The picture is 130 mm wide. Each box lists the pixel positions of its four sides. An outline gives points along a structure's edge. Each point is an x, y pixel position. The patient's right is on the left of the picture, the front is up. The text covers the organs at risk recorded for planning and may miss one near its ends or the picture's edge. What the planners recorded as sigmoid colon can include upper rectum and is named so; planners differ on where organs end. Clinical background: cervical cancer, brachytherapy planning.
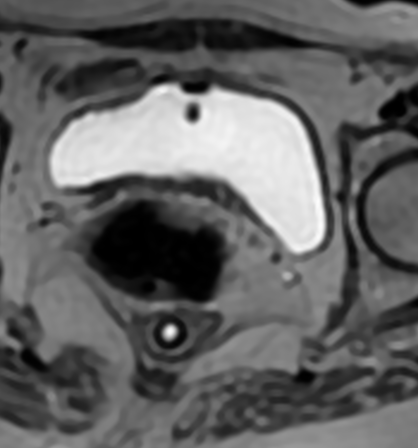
Pelvic MRI, axial T2-weighted image, close-up.
This slice includes the urinary bladder and the rectum. The urinary bladder measures 9.0 x 5.9 cm (width x depth). The rectum measures 2.7 x 1.6 cm (width x depth). The urinary bladder and the rectum lie 29 mm apart at their closest.
The urinary bladder lies at outline (163, 68) (185, 77) (216, 75) (304, 111) (330, 213) (314, 252) (287, 252) (225, 187) (111, 180) (60, 192) (48, 182) (46, 144) (60, 123) (94, 101) (144, 89).
Rectum: outline (180, 309) (192, 309) (199, 314) (211, 311) (216, 314) (218, 326) (194, 352) (180, 359) (166, 359) (144, 345) (132, 321) (139, 314) (151, 316) (158, 311).